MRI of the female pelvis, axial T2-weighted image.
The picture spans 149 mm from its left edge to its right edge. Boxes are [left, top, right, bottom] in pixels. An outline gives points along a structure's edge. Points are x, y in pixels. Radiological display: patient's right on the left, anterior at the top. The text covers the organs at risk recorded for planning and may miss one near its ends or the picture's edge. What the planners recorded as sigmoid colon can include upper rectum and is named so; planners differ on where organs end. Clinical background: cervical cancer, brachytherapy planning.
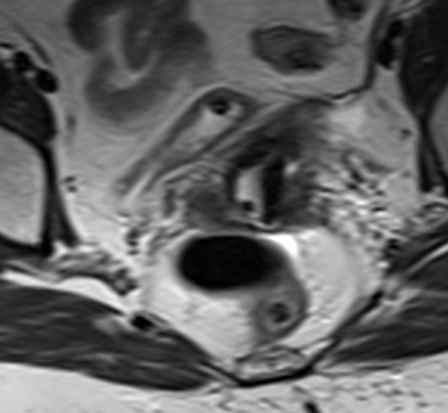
This slice includes the urinary bladder and the rectum. The urinary bladder measures 51 x 41 mm (width x depth).
[{"name": "urinary bladder", "at": "outline 215,88 256,100 256,116 237,122 197,153 159,172 128,206 113,206 110,190 128,162 159,141 200,97"}, {"name": "rectum", "at": "outline 193,228 252,231 287,252 308,296 302,318 268,346 221,346 156,305 153,274 175,237"}]